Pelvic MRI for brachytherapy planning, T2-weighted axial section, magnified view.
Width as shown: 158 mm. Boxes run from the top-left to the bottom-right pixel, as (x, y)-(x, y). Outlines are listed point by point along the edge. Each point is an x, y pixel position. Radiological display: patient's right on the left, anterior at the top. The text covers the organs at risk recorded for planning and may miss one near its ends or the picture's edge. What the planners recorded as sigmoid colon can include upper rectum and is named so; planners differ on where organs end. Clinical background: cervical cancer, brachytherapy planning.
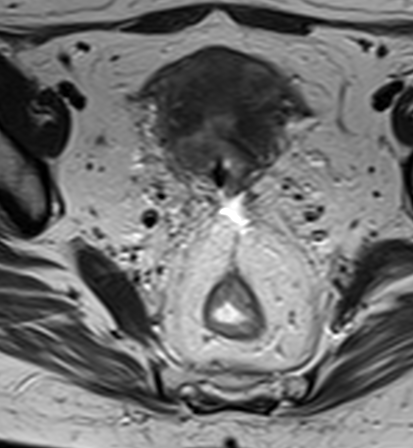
The rectum is 2.2 x 2.8 cm in width and depth here.
The rectum lies at outline (229, 270) (240, 276) (262, 309) (262, 329) (251, 340) (237, 340) (207, 323) (207, 301).